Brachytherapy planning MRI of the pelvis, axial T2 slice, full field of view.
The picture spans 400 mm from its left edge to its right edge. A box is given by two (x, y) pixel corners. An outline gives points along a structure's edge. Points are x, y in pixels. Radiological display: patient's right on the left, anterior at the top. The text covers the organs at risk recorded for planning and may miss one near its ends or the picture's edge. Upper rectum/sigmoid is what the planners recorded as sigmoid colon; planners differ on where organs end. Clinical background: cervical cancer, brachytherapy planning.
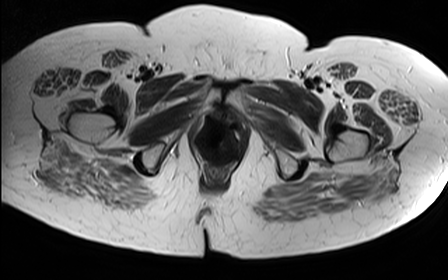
The slice passes about 4 cm below the center of the femoral heads. Organs at risk on this image: the rectum. The rectum is 1.6 x 1.4 cm in width and depth here.
[{"name": "rectum", "at": "outline (210, 167) (214, 170) (221, 170) (224, 174) (217, 181) (214, 181) (207, 174) (207, 170)"}]